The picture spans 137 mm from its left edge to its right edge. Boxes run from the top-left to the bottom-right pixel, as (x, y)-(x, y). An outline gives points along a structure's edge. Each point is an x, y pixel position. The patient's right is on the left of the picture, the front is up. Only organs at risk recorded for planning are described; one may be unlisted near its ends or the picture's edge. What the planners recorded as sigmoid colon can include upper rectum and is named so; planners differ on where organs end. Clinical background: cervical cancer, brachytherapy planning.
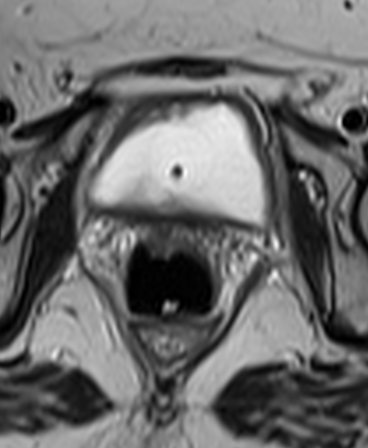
MRI of the female pelvis, axial T2 slice, magnified view.
The rectum measures 34 x 16 mm (width x depth).
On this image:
- Urinary bladder: outline (149, 96) (237, 96) (255, 114) (273, 163) (273, 209) (262, 223) (96, 209) (86, 199) (125, 114)
- Rectum: outline (135, 322) (142, 322) (156, 329) (181, 329) (184, 325) (202, 325) (206, 322) (216, 322) (220, 329) (195, 350) (170, 361) (156, 361) (132, 329)